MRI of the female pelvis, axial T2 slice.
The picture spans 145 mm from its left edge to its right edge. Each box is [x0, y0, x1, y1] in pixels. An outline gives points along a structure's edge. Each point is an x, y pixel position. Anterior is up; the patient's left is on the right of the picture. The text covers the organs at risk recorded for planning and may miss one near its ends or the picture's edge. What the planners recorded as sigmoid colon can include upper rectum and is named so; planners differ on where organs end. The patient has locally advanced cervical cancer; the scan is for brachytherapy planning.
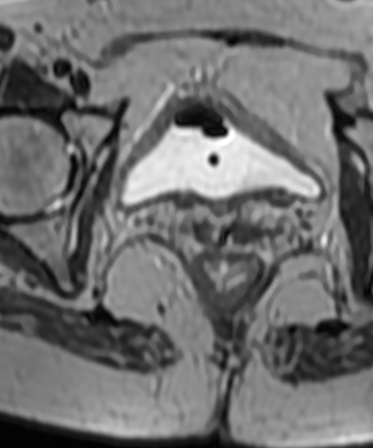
Organs at risk on this image: the bladder and the rectum.
The bladder is seen at outline 186,83 229,93 311,167 322,182 319,196 256,192 221,200 157,198 120,204 118,188 130,155 173,91.
The rectum lies at outline 210,256 254,258 260,264 247,299 229,311 219,309 208,293 202,264.